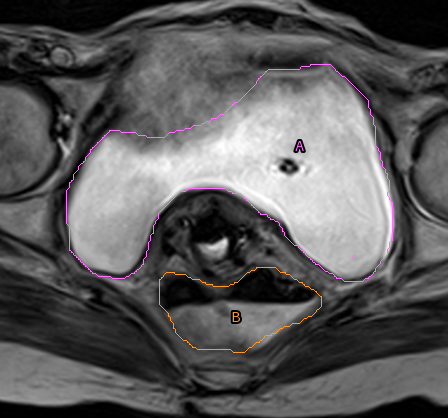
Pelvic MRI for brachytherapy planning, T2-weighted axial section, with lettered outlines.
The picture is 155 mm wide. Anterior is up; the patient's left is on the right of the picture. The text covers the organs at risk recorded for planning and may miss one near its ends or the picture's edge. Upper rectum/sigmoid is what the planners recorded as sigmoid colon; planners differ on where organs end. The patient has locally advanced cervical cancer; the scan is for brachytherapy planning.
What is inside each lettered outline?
A: bladder
B: rectum
The rectum measures 56 x 29 mm (width x depth). The bladder and the rectum lie 8 mm apart at their closest.